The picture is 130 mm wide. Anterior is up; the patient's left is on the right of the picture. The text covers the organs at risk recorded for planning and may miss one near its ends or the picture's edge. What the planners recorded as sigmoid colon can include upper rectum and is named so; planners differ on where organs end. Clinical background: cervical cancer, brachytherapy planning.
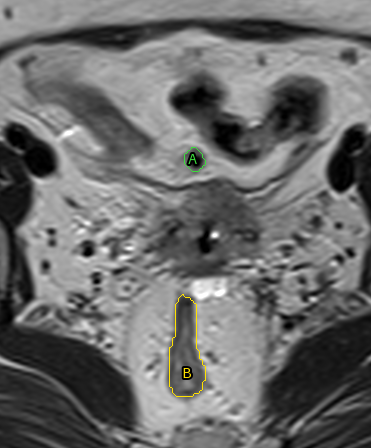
Pelvic MRI, T2-weighted axial section, with some structures outlined and lettered.
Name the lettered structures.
A: bladder
B: upper rectum/sigmoid colon